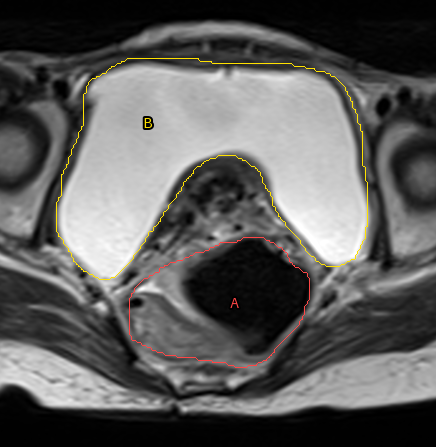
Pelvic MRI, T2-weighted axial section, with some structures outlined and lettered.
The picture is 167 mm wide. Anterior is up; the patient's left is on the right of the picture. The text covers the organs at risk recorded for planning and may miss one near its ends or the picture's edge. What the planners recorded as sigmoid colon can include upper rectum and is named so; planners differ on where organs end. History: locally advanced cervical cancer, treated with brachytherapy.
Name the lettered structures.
A: rectum
B: bladder